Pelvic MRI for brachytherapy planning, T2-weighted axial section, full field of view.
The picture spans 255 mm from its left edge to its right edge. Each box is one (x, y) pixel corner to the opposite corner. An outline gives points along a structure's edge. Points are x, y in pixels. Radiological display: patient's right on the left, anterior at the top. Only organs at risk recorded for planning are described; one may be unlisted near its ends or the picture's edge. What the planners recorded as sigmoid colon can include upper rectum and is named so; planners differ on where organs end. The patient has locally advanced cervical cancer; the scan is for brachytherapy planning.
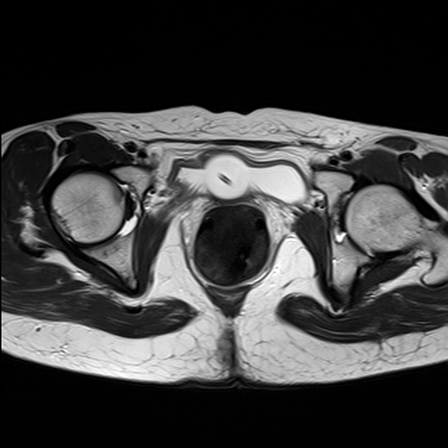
This image is taken about 0.5 cm below the center of the femoral heads. The rectum measures 26 x 16 mm (width x depth).
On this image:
- Bladder: outline 210,150 238,151 256,163 287,160 300,168 308,185 307,198 298,203 284,203 259,192 247,192 233,199 210,195 179,199 177,195 181,189 170,184 172,163 178,157 198,157
- Rectum: outline 245,284 248,284 251,287 251,293 244,303 234,311 223,308 207,291 207,289 210,286 214,286 217,289 223,289 224,290 233,290 237,287 242,287
- Right femoral head: outline 72,175 101,175 108,178 122,195 122,216 111,233 101,241 76,241 56,219 52,207 53,192 63,179